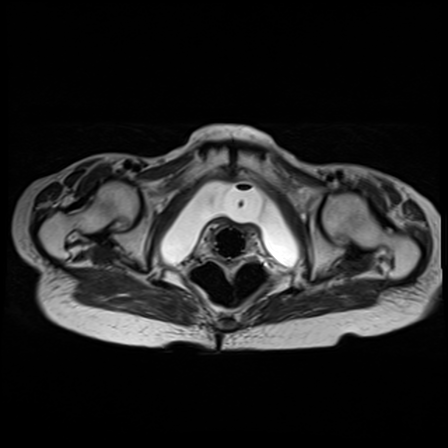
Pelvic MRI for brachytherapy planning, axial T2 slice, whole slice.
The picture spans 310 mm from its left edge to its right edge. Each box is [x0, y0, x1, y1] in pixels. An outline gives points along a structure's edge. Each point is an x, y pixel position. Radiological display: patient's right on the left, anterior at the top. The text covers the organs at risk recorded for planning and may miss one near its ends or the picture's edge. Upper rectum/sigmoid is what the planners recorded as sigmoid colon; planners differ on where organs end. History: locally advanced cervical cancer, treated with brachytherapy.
The slice passes about 1 cm caudal to the center of the femoral heads. The rectum is 6.1 x 4.1 cm in width and depth here.
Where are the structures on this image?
Bladder: outline 219,167 245,168 286,198 305,228 305,256 298,266 286,268 276,262 256,226 249,221 234,221 227,216 210,221 199,231 195,247 184,263 160,262 154,251 154,237 157,224 172,198 202,174.
Rectum: outline 247,255 265,259 273,273 269,287 254,303 233,312 214,311 189,287 186,273 196,261 202,258 235,261.